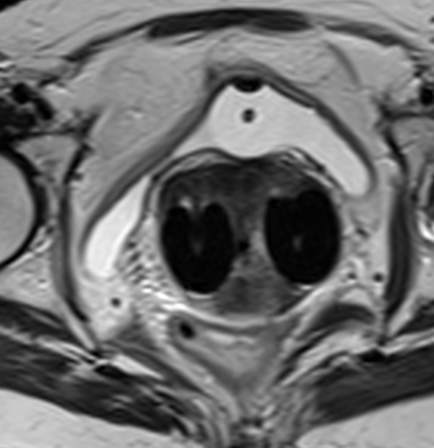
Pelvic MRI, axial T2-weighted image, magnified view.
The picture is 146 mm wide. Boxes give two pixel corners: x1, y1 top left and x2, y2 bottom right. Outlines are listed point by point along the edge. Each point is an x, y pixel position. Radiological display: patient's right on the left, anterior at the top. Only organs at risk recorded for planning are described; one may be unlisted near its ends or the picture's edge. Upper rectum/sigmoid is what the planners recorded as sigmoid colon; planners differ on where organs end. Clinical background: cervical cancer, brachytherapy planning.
Organs at risk on this image: the bladder and the rectum. The rectum measures 4.2 x 2.6 cm (width x depth).
The bladder is seen at outline 241,59 262,62 302,96 330,109 360,142 373,167 370,188 351,198 293,148 182,155 161,173 121,250 121,271 112,281 87,281 78,250 96,207 152,145 207,99 207,72.
The rectum occupies outline 173,314 231,330 256,327 265,330 281,321 290,321 293,327 278,339 271,354 262,364 259,376 247,388 235,388 213,367 198,360 170,336.